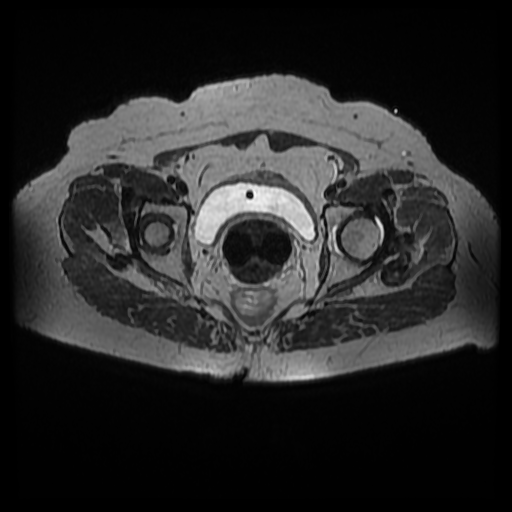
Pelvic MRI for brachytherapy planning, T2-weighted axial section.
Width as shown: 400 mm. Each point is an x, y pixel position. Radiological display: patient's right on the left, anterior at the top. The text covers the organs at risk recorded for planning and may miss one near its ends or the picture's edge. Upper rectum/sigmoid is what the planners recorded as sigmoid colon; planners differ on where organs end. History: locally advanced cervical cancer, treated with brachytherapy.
Level: about 1 cm cranial to the center of the femoral heads. The rectum is 38 x 30 mm in width and depth here. The urinary bladder and the rectum lie 39 mm apart at their closest.
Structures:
- Urinary bladder: (252, 192)
- Rectum: (253, 305)
- Right femoral head: (157, 234)
- Left femoral head: (359, 237)